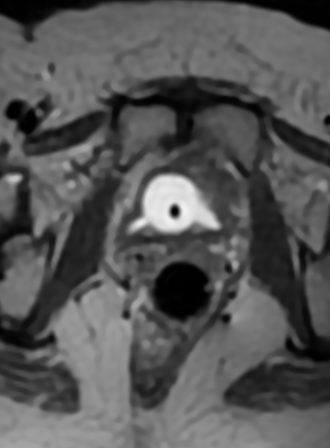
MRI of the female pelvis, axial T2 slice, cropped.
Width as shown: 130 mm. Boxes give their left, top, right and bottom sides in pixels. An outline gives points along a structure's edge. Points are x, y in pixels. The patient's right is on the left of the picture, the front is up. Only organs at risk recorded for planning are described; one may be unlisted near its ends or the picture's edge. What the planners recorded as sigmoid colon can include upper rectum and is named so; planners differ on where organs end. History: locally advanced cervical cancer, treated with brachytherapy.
The bladder is 4.8 x 3.9 cm in width and depth on this image. The bladder and the rectum lie 25 mm apart at their closest.
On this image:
- Bladder: box left=115, top=149, right=235, bottom=246
- Rectum: box left=134, top=308, right=182, bottom=373